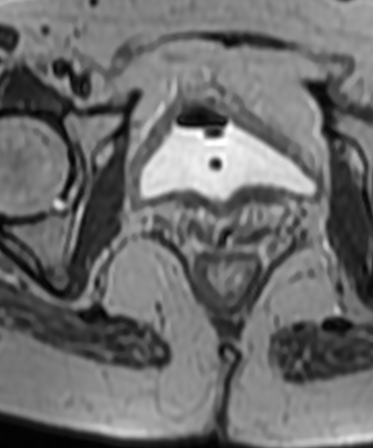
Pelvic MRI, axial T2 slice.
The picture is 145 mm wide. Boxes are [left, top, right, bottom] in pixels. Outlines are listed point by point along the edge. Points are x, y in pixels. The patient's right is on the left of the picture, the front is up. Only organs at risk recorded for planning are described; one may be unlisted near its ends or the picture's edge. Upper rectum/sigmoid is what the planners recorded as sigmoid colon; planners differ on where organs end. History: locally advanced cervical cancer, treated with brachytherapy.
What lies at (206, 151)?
Urinary bladder.
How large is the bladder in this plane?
The urinary bladder measures 73 x 54 mm (width x depth).
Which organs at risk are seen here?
Organs at risk on this slice: the urinary bladder and the rectum.
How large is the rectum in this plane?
The rectum is 22 x 18 mm in width and depth here.
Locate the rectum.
Box [204, 257, 260, 304].